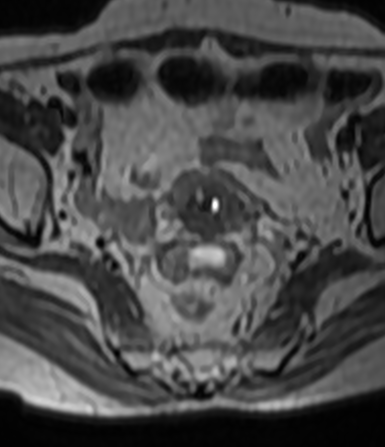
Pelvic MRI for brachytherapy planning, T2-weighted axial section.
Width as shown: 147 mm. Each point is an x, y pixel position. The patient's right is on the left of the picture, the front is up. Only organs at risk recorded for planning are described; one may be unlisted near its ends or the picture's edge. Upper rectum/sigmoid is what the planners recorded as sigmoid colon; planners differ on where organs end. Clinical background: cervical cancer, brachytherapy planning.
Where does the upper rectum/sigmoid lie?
The upper rectum/sigmoid is seen across the midline.
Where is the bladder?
(247, 119).
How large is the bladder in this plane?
The bladder is 6 x 6 mm in width and depth on this image.
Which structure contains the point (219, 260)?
Upper rectum/sigmoid.
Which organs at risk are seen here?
Organs at risk on this image: the bladder and the upper rectum/sigmoid.